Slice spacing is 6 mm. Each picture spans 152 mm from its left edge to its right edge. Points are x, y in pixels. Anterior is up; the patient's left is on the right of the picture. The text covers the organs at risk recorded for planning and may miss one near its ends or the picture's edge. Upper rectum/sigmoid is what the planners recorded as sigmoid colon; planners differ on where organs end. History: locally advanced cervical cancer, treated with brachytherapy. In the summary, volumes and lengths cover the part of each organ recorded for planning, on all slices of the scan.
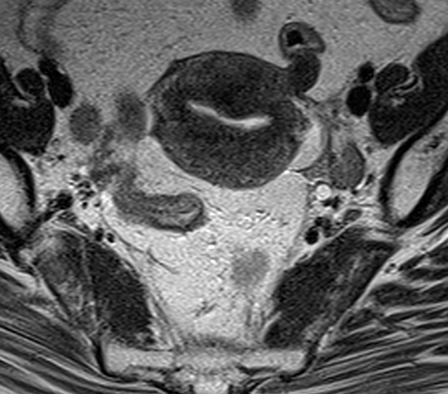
MRI of the female pelvis: 13 axial T2-weighted images, ordered from cranial to caudal.
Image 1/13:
Points: upper rectum/sigmoid (172, 210). The upper rectum/sigmoid is seen to the patient's right of the midline.
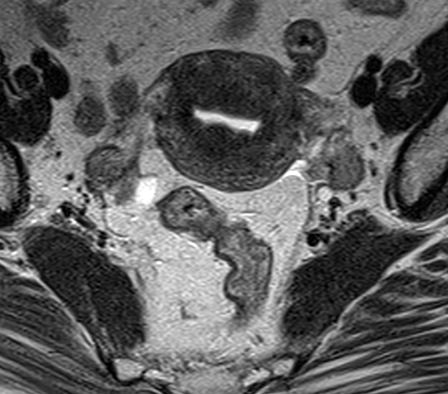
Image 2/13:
Points: upper rectum/sigmoid (247, 280). The upper rectum/sigmoid is seen across the midline.
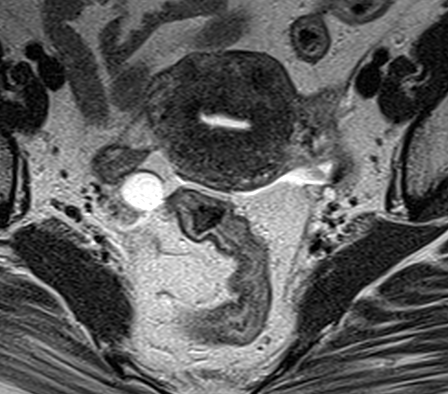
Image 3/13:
Points: upper rectum/sigmoid (199, 218). The upper rectum/sigmoid is seen across the midline.
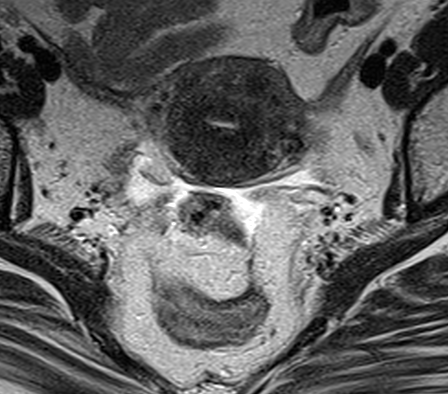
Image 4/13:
Points: upper rectum/sigmoid (part 1) (190, 319), upper rectum/sigmoid (part 2) (203, 212). This slice cuts the upper rectum/sigmoid in two places.
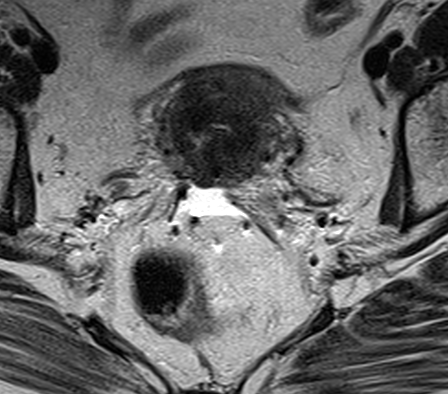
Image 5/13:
Points: rectum (168, 287). The rectum is 27 x 32 mm in width and depth here.
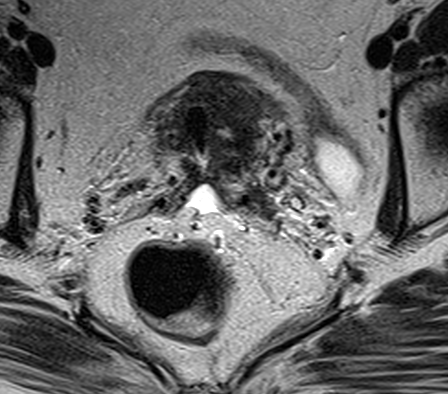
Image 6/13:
Points: bladder (339, 172), rectum (183, 289). The rectum is 36 x 34 mm in width and depth here.
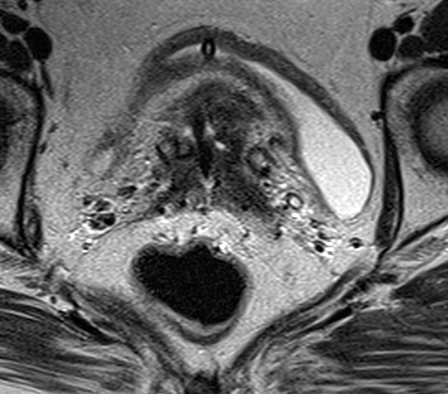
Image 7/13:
Points: bladder (333, 160), rectum (201, 289). The bladder measures 98 x 67 mm (width x depth). The rectum measures 42 x 34 mm (width x depth).
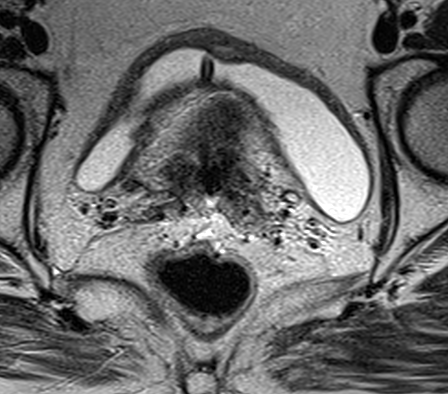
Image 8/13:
Points: bladder (317, 135), rectum (208, 284). The bladder is 102 x 67 mm in width and depth on this image.
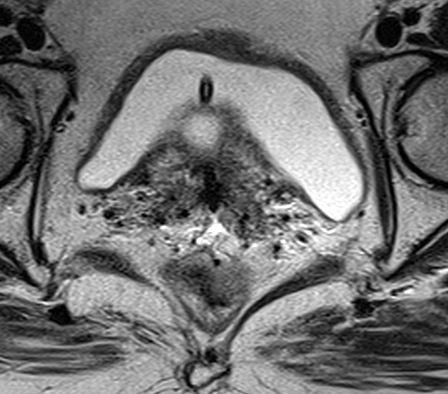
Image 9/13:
Points: bladder (203, 87), rectum (210, 286). The bladder measures 100 x 66 mm (width x depth). The bladder and the rectum lie 30 mm apart at their closest.
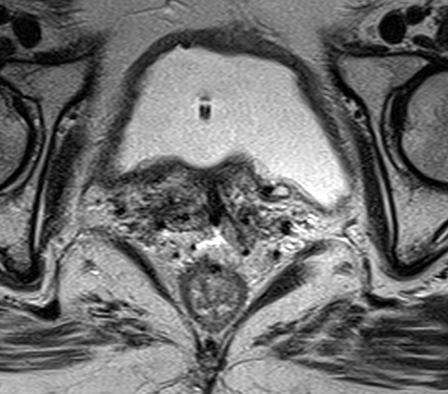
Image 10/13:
Points: bladder (212, 80), rectum (210, 293).
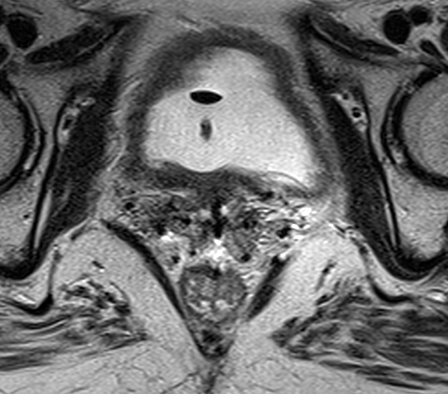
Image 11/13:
Points: bladder (194, 120), rectum (210, 297). The rectum is 22 x 22 mm in width and depth here.
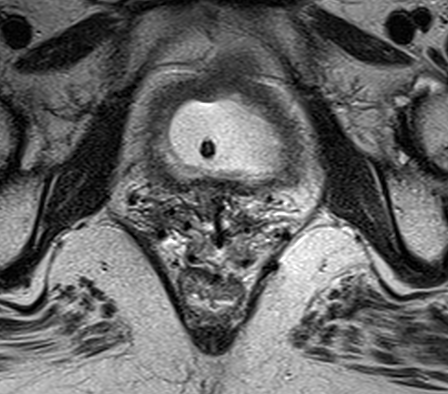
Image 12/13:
Points: bladder (223, 126), rectum (203, 291). The bladder measures 50 x 48 mm (width x depth).
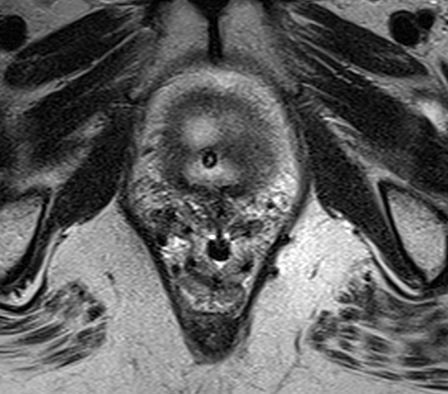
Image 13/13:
Points: bladder (197, 120), rectum (206, 298). The bladder is 38 x 23 mm in width and depth on this image.
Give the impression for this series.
- The bladder takes up about 108 mL and is 4.8 cm tall as recorded.
- The recorded part of the rectum is 5.4 cm tall, about 31 mL.
- Upper rectum/sigmoid, recorded part: about 18 mL over 2.4 cm in height.
- The rectum is deepest on image 6 (34 mm front to back).